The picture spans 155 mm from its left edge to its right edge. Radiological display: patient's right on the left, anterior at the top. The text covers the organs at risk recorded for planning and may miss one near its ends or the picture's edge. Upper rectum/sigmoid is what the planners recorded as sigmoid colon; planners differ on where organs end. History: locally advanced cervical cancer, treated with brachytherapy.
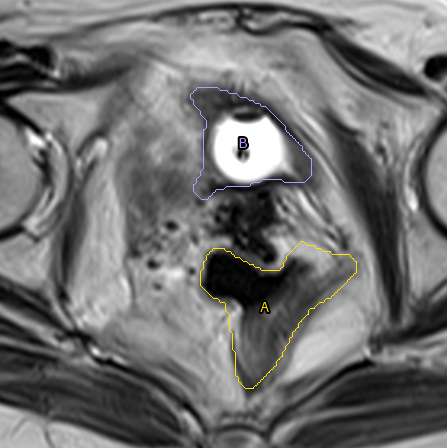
Pelvic MRI for brachytherapy planning, T2-weighted axial section, with lettered outlines.
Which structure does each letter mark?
A: rectum
B: bladder